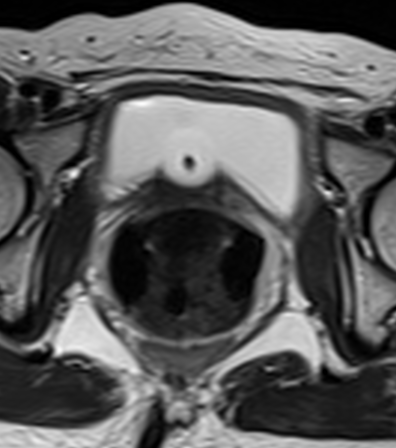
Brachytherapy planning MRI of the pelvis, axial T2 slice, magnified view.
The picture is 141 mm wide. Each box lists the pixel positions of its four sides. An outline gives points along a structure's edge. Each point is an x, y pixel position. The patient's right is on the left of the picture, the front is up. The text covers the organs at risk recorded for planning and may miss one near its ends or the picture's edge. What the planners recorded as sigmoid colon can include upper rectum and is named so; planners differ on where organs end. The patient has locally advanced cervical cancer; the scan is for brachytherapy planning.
The rectum measures 34 x 14 mm (width x depth). A gap of 45 mm separates the bladder from the rectum on this image.
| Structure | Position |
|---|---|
| bladder | outline (135, 84) (201, 84) (293, 99) (302, 108) (296, 216) (278, 222) (222, 174) (177, 186) (153, 171) (126, 198) (108, 201) (99, 186) (105, 114) (111, 99) |
| rectum | outline (225, 338) (230, 338) (233, 347) (207, 368) (192, 374) (171, 374) (159, 365) (153, 365) (141, 350) (144, 344) (162, 344) (165, 347) (213, 347) |